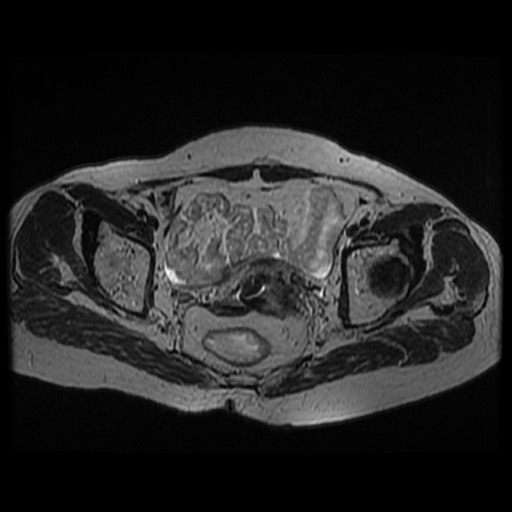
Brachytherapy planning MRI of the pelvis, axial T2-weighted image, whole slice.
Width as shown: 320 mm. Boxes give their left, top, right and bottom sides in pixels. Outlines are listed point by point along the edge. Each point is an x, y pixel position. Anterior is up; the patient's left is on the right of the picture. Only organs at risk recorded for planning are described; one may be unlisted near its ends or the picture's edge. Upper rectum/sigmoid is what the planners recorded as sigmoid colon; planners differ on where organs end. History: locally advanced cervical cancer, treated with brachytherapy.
Level: about 2 cm above the center of the femoral heads. The rectum is 4.2 x 2.3 cm in width and depth here.
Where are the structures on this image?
Rectum: box left=203, top=328, right=269, bottom=364.